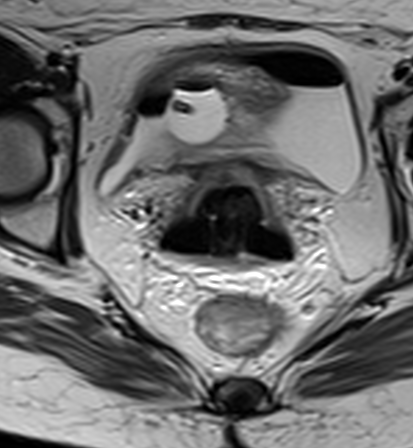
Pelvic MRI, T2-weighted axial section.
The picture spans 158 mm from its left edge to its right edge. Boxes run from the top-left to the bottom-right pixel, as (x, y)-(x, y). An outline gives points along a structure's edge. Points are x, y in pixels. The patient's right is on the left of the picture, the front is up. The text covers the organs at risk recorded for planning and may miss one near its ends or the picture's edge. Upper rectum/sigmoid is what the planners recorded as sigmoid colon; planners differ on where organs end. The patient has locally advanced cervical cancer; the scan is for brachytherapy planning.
Organs at risk on this slice: the bladder and the rectum. The bladder is 104 x 61 mm in width and depth on this image. The rectum measures 34 x 24 mm (width x depth). The bladder and the rectum lie 46 mm apart at their closest.
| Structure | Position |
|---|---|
| bladder | outline (198, 40) (304, 40) (334, 59) (351, 79) (365, 129) (365, 165) (357, 182) (345, 193) (329, 195) (293, 176) (240, 165) (162, 170) (101, 195) (95, 170) (137, 76) (168, 45) |
| rectum | outline (218, 293) (273, 301) (282, 309) (276, 334) (257, 354) (223, 354) (195, 337) (198, 307) |